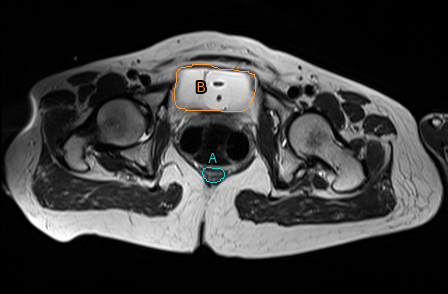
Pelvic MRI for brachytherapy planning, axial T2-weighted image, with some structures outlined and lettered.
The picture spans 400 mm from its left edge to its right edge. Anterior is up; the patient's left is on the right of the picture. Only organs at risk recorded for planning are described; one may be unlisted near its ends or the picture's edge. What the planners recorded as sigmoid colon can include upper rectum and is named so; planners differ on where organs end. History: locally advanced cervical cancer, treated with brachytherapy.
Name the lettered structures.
A: rectum
B: urinary bladder
This image is taken about 1.5 cm caudal to the center of the femoral heads. The urinary bladder is 7.4 x 4.2 cm in width and depth on this image. The rectum is 2.1 x 1.5 cm in width and depth here. A gap of 51 mm separates the urinary bladder from the rectum on this image.